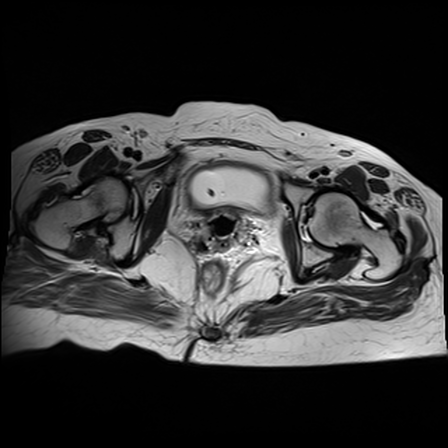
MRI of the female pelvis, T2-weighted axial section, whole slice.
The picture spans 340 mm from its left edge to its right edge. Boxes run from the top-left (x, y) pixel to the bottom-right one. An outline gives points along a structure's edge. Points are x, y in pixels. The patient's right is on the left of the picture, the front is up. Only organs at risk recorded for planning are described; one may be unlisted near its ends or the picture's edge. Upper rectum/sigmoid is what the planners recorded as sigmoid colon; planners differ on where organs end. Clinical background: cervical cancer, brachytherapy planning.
The slice passes about 1.5 cm caudal to the center of the femoral heads. The urinary bladder is 68 x 41 mm in width and depth on this image. The rectum is 18 x 26 mm in width and depth here. A gap of 38 mm separates the urinary bladder from the rectum on this image.
The urinary bladder is seen at outline 216,161 248,164 265,171 272,182 270,200 275,210 270,214 262,214 228,205 209,210 193,209 186,198 188,177 198,167.
The rectum lies at outline 206,261 220,262 224,266 223,280 213,293 207,293 203,289 202,266.